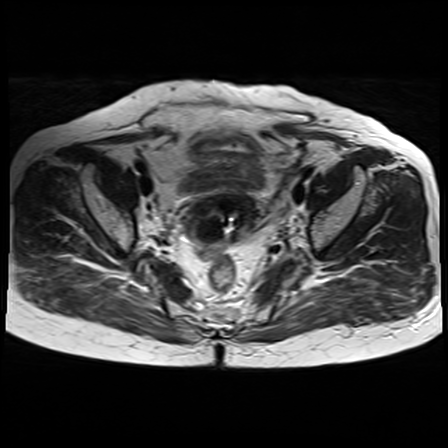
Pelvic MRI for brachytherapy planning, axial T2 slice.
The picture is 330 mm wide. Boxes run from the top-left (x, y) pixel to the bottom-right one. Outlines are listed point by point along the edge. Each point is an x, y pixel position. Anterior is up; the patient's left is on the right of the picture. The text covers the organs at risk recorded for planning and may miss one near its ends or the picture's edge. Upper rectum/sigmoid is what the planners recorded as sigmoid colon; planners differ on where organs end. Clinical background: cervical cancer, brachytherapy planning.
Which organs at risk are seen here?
This slice includes the bladder and the upper rectum/sigmoid.
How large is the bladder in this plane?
The bladder measures 65 x 48 mm (width x depth).
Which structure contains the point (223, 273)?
Upper rectum/sigmoid.
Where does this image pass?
This image is taken about 4 cm cranial to the center of the femoral heads.
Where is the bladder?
Outline 213,129 231,129 240,132 252,137 259,144 265,179 258,188 248,189 230,186 195,189 189,193 179,192 179,182 196,168 196,164 186,154 186,146 189,140 196,135 200,136.